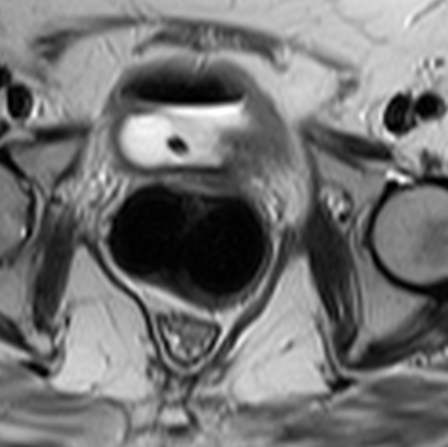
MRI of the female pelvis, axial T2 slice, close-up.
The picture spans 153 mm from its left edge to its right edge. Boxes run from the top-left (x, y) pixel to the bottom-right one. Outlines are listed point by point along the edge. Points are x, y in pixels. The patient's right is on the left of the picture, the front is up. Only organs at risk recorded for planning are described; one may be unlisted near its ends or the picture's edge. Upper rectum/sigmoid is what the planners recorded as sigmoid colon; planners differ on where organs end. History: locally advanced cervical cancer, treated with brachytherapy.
The urinary bladder is 66 x 41 mm in width and depth on this image. The rectum measures 21 x 18 mm (width x depth). The urinary bladder and the rectum lie 50 mm apart at their closest.
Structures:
- Urinary bladder: box (99, 51) to (291, 170)
- Rectum: box (161, 314) to (222, 364)